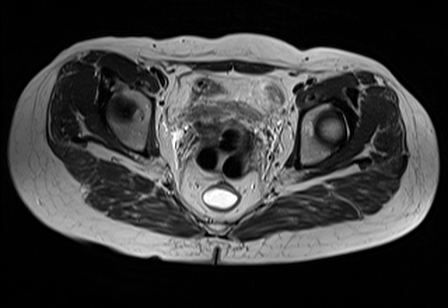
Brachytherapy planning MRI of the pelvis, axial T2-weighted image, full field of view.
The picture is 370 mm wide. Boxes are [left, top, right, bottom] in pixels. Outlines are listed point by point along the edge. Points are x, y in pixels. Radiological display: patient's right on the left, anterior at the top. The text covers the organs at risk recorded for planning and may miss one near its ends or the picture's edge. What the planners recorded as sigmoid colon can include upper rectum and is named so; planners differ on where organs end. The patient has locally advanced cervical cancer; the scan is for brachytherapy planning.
Level: about 2 cm cranial to the center of the femoral heads. Organs at risk on this slice: the bladder, the rectum and the left femoral head. The rectum measures 3.1 x 2.5 cm (width x depth). This slice cuts the bladder in two places.
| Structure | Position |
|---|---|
| bladder (part 1) | outline 224,100 238,100 252,104 261,111 261,116 258,119 247,119 234,115 207,115 192,121 186,119 186,112 193,105 205,101 |
| bladder (part 2) | outline 198,79 206,79 214,81 221,87 221,93 220,94 202,95 196,101 191,101 189,100 191,88 |
| rectum | outline 221,182 226,182 238,193 238,202 228,212 214,212 206,207 202,200 203,192 |
| left femoral head | outline 324,118 336,118 340,122 342,133 336,139 325,140 321,137 319,122 |